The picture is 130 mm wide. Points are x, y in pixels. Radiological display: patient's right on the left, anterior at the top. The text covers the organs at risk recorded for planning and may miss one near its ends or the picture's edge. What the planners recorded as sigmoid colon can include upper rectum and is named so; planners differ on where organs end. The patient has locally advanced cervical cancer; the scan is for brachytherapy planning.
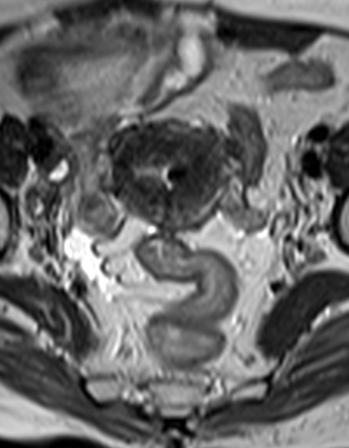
Pelvic MRI, axial T2 slice, close-up.
Organs at risk on this image: the upper rectum/sigmoid colon. The upper rectum/sigmoid colon is seen across the midline.
Upper rectum/sigmoid colon: (184, 336).